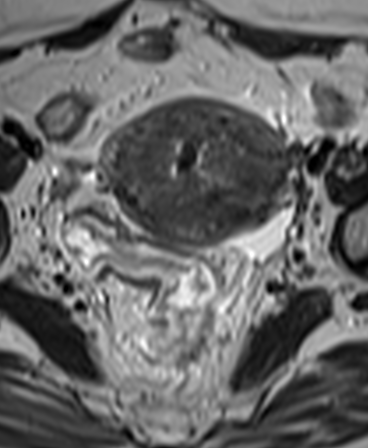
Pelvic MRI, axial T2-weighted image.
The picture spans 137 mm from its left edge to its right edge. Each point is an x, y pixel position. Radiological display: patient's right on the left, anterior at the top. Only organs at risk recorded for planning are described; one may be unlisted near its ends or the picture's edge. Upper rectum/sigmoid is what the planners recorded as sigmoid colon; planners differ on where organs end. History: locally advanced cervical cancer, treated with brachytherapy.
The upper rectum/sigmoid colon is seen across the midline.
[{"name": "upper rectum/sigmoid colon", "at": "(181, 287)"}]